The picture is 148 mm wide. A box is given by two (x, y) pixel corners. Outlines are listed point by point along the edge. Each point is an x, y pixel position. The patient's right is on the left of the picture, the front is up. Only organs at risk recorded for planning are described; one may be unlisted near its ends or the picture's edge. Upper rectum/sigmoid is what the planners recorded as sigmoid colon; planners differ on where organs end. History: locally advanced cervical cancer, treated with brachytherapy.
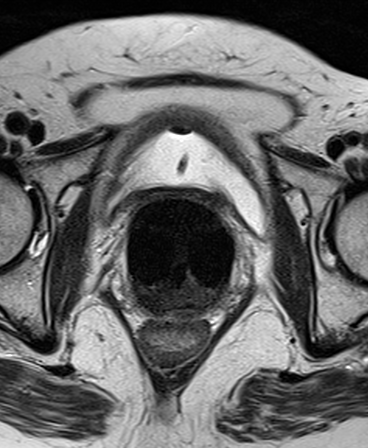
Pelvic MRI, T2-weighted axial section, close-up.
Organs at risk on this slice: the urinary bladder and the rectum.
The urinary bladder is seen at box (98, 110)-(274, 237).
The rectum is seen at box (137, 317)-(209, 367).